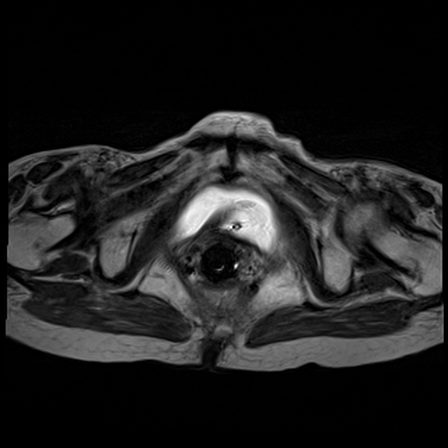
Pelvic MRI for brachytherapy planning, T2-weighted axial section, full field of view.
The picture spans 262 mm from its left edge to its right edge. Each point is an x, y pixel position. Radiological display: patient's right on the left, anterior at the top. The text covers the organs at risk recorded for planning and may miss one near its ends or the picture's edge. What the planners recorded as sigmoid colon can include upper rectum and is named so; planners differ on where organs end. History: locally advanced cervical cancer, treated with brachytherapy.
This image is taken about 1.5 cm below the center of the femoral heads. The rectum is 3.5 x 1.8 cm in width and depth here.
Structures:
- Urinary bladder: (237, 210)
- Rectum: (233, 298)